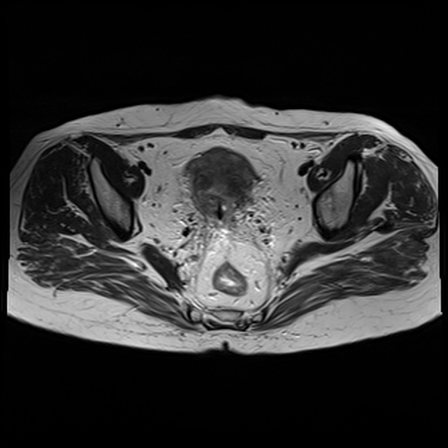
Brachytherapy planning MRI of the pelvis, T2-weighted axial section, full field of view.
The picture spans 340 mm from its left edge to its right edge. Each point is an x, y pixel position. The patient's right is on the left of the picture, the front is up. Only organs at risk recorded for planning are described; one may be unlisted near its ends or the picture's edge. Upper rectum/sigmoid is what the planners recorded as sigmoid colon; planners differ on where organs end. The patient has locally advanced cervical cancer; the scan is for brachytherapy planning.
Level: about 3 cm cranial to the center of the femoral heads. The rectum measures 26 x 26 mm (width x depth).
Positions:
- Rectum: (228, 279)